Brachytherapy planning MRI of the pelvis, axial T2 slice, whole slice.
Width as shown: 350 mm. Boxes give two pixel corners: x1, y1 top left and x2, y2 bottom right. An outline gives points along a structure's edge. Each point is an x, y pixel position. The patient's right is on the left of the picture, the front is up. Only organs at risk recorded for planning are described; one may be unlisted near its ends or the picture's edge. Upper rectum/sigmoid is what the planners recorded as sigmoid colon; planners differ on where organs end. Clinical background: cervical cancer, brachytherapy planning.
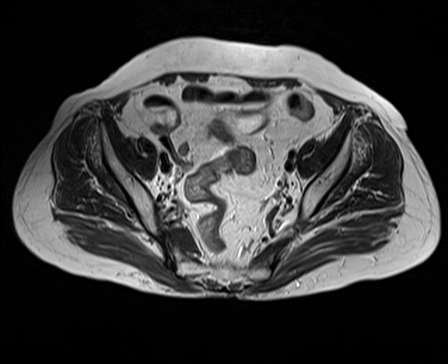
This image is taken about 5 cm cranial to the center of the femoral heads. This slice includes the upper rectum/sigmoid. The upper rectum/sigmoid lies across the midline.
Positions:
- Upper rectum/sigmoid: outline 234,144 245,144 255,153 255,170 248,175 231,174 217,181 212,193 224,203 217,227 223,247 217,252 212,252 198,233 198,223 217,206 212,202 192,203 185,195 184,179 202,163